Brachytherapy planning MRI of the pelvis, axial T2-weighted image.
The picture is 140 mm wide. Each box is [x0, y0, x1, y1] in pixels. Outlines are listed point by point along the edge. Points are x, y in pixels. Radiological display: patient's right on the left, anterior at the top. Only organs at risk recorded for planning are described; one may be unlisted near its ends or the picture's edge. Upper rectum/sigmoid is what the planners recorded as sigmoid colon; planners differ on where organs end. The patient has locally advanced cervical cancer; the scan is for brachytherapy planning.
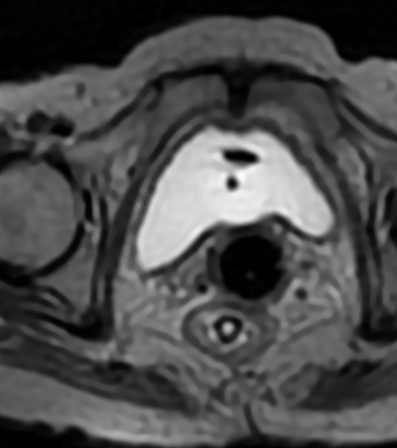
The urinary bladder measures 7.3 x 5.3 cm (width x depth). The rectum measures 3.3 x 2.1 cm (width x depth). A gap of 17 mm separates the urinary bladder from the rectum on this image.
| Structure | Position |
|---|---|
| urinary bladder | outline 238,122 265,122 297,143 334,211 332,232 313,236 282,217 265,217 211,229 181,257 150,271 137,269 131,259 133,232 158,175 198,129 |
| rectum | outline 200,301 265,307 276,322 271,341 248,358 225,358 200,347 183,328 187,307 |